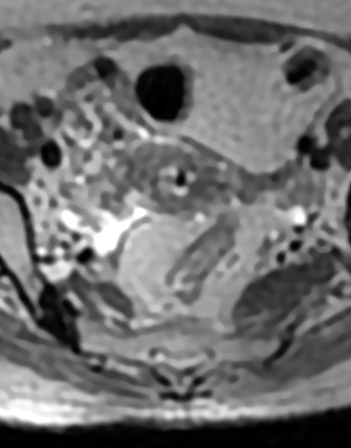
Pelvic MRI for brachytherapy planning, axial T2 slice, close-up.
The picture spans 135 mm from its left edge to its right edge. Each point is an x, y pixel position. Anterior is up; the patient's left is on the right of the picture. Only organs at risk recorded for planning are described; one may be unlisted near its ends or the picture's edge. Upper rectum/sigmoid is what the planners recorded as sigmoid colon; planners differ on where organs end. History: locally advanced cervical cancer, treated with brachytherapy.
Organs at risk on this image: the upper rectum/sigmoid colon. The upper rectum/sigmoid colon is seen across the midline.
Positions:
- Upper rectum/sigmoid colon: (218, 243)